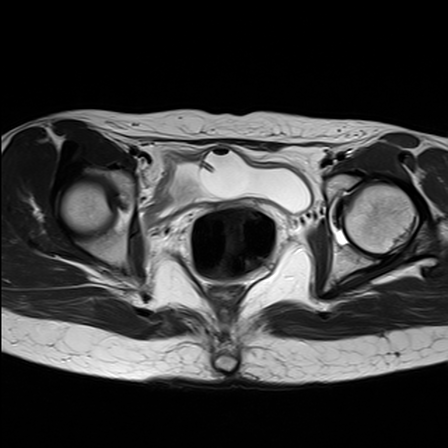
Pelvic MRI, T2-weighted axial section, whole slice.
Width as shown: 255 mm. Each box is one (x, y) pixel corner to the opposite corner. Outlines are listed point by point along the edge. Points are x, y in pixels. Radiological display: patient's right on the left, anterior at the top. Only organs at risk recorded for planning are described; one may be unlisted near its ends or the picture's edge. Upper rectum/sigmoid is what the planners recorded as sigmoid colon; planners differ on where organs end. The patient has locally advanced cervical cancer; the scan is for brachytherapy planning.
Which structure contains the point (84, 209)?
Right femoral head.
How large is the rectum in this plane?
The rectum is 22 x 22 mm in width and depth here.
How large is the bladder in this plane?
The urinary bladder is 96 x 48 mm in width and depth on this image.
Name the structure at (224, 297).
Rectum.
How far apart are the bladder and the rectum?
The urinary bladder and the rectum lie 44 mm apart at their closest.
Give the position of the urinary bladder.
Outline 216,146 228,146 261,164 287,164 311,189 308,206 293,213 269,200 241,198 195,206 147,228 143,216 164,172 164,153 195,154.